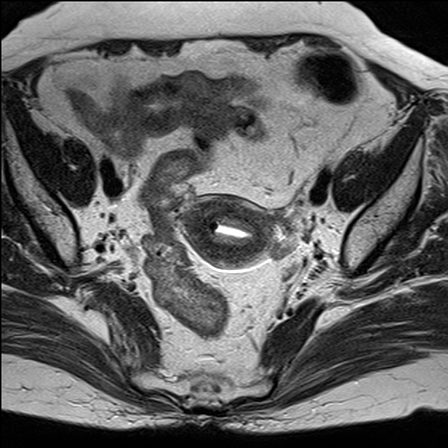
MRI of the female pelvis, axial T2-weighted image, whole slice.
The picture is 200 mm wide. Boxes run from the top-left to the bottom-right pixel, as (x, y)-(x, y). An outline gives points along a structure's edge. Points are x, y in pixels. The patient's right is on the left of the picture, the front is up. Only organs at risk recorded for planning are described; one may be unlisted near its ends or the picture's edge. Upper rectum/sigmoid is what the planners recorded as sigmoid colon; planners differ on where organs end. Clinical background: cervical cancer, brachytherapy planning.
This image is taken about 4.5 cm above the center of the femoral heads.
On this image:
- Upper rectum/sigmoid colon: outline (171, 150) (186, 150) (199, 163) (196, 170) (177, 185) (168, 213) (168, 230) (184, 248) (193, 269) (226, 296) (228, 303) (226, 317) (213, 332) (193, 329) (158, 307) (144, 275) (146, 258) (142, 244) (153, 231) (144, 199) (144, 182) (156, 160)